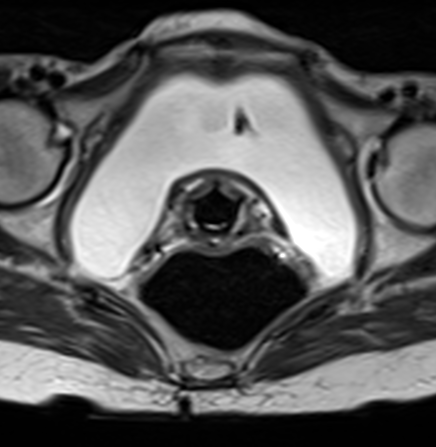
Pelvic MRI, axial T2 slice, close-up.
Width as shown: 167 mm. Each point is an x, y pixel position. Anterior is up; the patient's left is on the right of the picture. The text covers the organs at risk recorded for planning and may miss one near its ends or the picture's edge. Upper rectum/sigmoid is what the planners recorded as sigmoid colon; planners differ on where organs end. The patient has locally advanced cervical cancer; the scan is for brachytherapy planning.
The urinary bladder measures 11.9 x 8.5 cm (width x depth). The rectum measures 6.6 x 4.0 cm (width x depth). The urinary bladder and the rectum lie 3 mm apart at their closest.
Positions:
- Urinary bladder: (208, 117)
- Rectum: (210, 301)